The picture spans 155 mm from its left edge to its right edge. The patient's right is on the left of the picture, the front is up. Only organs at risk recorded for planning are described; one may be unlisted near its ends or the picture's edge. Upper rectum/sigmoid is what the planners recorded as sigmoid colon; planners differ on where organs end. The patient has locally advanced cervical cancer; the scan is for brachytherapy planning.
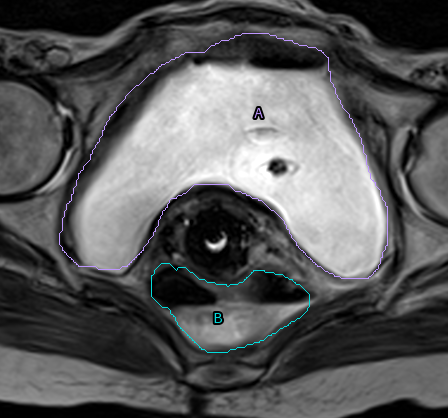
MRI of the female pelvis, axial T2 slice, with some structures outlined and lettered.
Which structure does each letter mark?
A: urinary bladder
B: rectum
The urinary bladder and the rectum lie 8 mm apart at their closest.